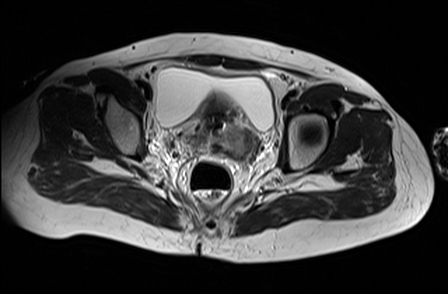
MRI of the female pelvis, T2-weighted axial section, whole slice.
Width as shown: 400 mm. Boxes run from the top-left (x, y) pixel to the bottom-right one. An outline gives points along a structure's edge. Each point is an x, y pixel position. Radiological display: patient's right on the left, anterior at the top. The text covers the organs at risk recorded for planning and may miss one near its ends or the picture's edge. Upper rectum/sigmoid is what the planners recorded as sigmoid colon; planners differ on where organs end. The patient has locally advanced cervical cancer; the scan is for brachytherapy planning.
This image is taken about 2 cm above the center of the femoral heads. The bladder is 108 x 56 mm in width and depth on this image. The rectum measures 38 x 44 mm (width x depth).
The bladder occupies box (155, 67) to (275, 129).
The rectum occupies box (190, 161) to (231, 209).